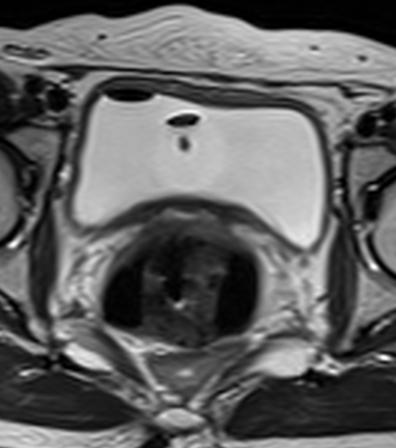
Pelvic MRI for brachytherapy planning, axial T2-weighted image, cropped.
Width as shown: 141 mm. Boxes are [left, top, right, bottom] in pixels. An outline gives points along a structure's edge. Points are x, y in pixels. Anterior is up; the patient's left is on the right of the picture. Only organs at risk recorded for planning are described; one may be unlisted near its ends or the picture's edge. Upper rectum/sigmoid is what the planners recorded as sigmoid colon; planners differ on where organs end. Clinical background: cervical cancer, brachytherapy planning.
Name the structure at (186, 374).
Rectum.
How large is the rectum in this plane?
The rectum measures 3.6 x 2.1 cm (width x depth).
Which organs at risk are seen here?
Organs at risk on this image: the urinary bladder and the rectum.
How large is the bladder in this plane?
The urinary bladder is 9.6 x 6.2 cm in width and depth on this image.
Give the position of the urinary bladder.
Box [66, 77, 333, 249].